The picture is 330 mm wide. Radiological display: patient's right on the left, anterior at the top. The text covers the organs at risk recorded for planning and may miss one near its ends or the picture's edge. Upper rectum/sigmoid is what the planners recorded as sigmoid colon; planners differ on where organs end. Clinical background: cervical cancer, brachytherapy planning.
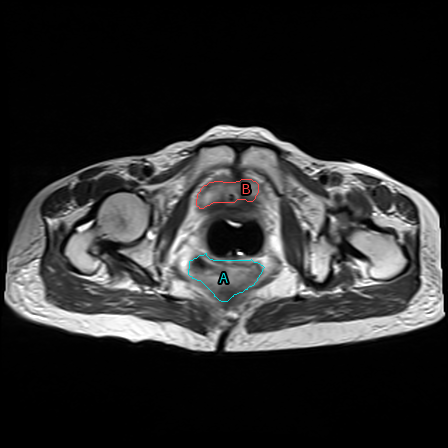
MRI of the female pelvis, T2-weighted axial section, with lettered outlines.
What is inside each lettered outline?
A: rectum
B: urinary bladder
This image is taken about 1.5 cm caudal to the center of the femoral heads. The urinary bladder is 46 x 22 mm in width and depth on this image. A gap of 34 mm separates the urinary bladder from the rectum on this image.